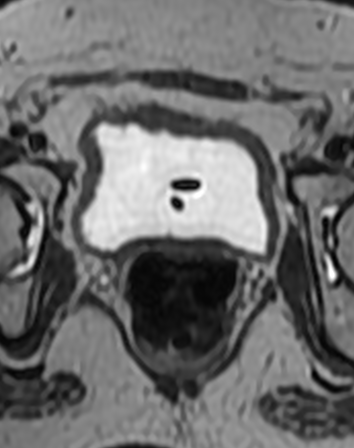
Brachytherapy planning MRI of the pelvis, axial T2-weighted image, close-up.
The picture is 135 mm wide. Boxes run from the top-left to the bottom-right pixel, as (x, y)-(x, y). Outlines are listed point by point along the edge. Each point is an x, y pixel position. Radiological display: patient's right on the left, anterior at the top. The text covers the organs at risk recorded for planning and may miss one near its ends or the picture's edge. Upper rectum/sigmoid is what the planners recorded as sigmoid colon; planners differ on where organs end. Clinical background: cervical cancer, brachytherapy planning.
The bladder is 79 x 58 mm in width and depth on this image.
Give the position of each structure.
The bladder lies at box (74, 109)-(280, 260).